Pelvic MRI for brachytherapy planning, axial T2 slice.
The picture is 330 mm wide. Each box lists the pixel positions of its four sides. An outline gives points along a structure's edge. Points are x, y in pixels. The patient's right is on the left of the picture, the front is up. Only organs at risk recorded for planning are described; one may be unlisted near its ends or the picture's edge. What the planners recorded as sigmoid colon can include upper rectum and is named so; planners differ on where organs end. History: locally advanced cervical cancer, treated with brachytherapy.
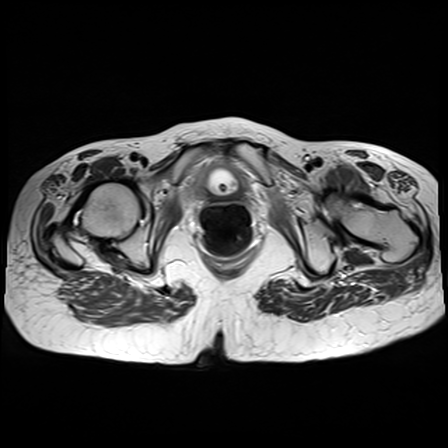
The slice passes about 1.5 cm below the center of the femoral heads.
Bladder: outline (219, 163) (230, 164) (241, 177) (244, 182) (241, 193) (230, 199) (202, 199) (196, 196) (193, 184) (199, 171).
The rectum is seen at outline (252, 245) (255, 245) (258, 248) (255, 256) (234, 276) (219, 276) (205, 265) (203, 259) (206, 256) (220, 261) (231, 261) (235, 259).